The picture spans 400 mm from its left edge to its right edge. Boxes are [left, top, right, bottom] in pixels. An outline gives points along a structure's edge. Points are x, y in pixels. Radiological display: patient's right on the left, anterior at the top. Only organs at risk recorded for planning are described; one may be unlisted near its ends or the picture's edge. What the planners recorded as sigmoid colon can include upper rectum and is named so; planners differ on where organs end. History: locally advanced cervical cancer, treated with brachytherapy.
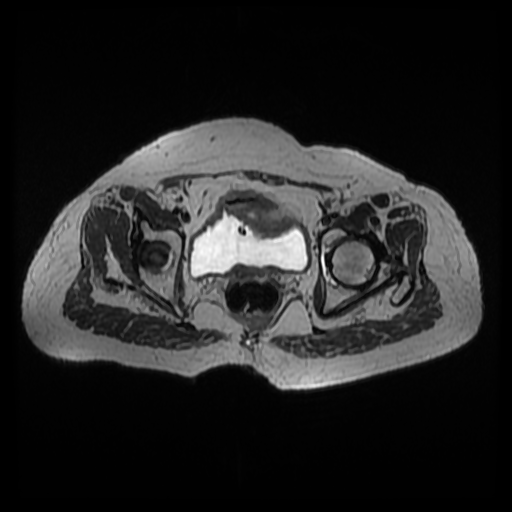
Pelvic MRI, axial T2-weighted image, full field of view.
This image is taken about 0.5 cm cranial to the center of the femoral heads. The urinary bladder is 95 x 68 mm in width and depth on this image. The rectum measures 27 x 12 mm (width x depth). A gap of 33 mm separates the urinary bladder from the rectum on this image.
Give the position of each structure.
The urinary bladder lies at box [188, 191, 309, 277].
The rectum occupies box [235, 313, 269, 327].
The right femoral head is seen at box [150, 251, 164, 263].
The left femoral head is seen at box [331, 240, 376, 284].